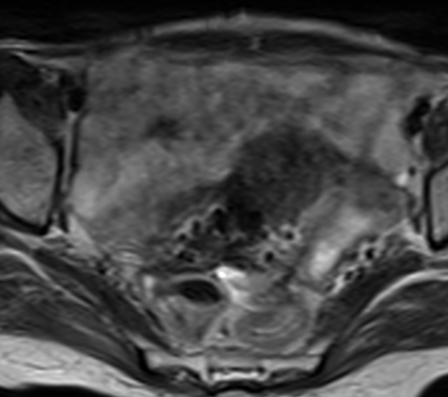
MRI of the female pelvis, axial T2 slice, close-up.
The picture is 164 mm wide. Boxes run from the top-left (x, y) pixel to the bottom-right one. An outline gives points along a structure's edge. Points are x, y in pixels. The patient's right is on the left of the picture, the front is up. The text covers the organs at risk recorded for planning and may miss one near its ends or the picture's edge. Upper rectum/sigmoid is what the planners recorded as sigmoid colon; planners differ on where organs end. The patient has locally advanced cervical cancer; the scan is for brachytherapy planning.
Organs at risk on this image: the upper rectum/sigmoid. The upper rectum/sigmoid lies across the midline.
The upper rectum/sigmoid lies at outline 225,262 239,270 281,268 284,286 302,313 302,326 292,342 273,350 199,344 181,334 154,307 144,286 146,273 157,265 204,270.